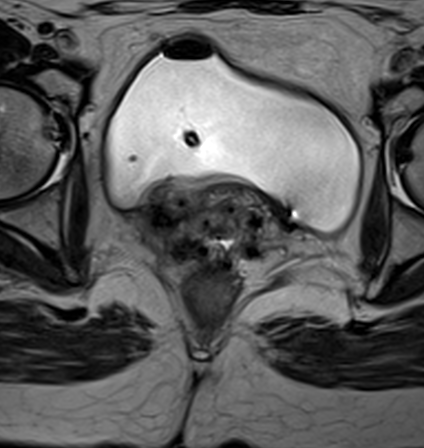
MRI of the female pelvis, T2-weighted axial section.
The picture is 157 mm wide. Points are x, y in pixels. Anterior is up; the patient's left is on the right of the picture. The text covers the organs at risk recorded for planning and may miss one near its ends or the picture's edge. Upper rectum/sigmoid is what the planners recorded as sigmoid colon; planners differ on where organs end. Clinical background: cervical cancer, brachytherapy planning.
Organs at risk on this slice: the urinary bladder and the rectum. The rectum measures 2.2 x 2.8 cm (width x depth).
The urinary bladder lies at (255, 131).
Rectum: (204, 292).